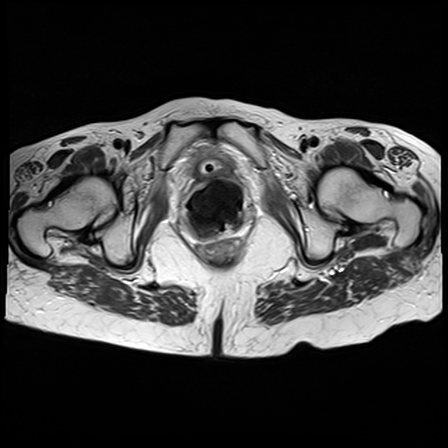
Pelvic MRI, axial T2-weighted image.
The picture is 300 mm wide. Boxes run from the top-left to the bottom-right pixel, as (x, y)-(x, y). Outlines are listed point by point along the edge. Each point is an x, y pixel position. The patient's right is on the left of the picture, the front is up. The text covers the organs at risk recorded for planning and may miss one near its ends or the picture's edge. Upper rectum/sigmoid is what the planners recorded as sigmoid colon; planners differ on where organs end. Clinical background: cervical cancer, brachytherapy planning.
This image is taken about 1.5 cm below the center of the femoral heads. The bladder is 28 x 17 mm in width and depth on this image. The rectum is 33 x 19 mm in width and depth here. The bladder and the rectum lie 43 mm apart at their closest.
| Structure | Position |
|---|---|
| bladder | box (190, 153)-(231, 177) |
| rectum | box (195, 238)-(243, 265) |